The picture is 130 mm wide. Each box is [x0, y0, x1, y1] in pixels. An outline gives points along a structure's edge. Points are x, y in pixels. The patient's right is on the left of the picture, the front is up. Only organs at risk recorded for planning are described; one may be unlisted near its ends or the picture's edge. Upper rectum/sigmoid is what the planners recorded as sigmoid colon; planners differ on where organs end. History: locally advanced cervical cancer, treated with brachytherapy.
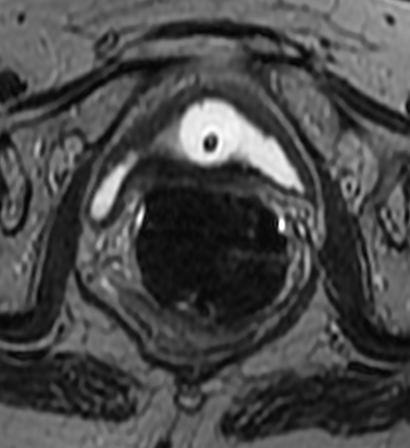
MRI of the female pelvis, axial T2 slice, cropped.
This slice includes the bladder and the rectum. The rectum measures 42 x 19 mm (width x depth). A gap of 22 mm separates the bladder from the rectum on this image.
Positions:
- Bladder: outline 204,83 237,85 257,97 310,166 316,178 314,194 301,198 237,162 194,166 149,156 135,166 109,220 89,222 85,202 121,129 164,99
- Rectum: outline 127,291 137,293 170,322 210,328 241,320 247,324 249,334 243,342 218,350 190,350 162,344 143,332 123,312 119,299